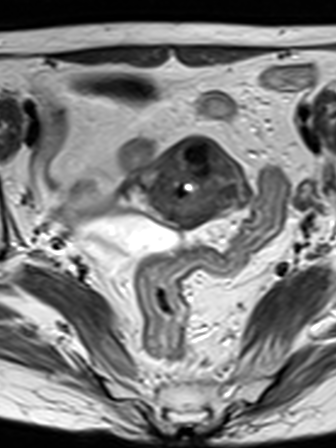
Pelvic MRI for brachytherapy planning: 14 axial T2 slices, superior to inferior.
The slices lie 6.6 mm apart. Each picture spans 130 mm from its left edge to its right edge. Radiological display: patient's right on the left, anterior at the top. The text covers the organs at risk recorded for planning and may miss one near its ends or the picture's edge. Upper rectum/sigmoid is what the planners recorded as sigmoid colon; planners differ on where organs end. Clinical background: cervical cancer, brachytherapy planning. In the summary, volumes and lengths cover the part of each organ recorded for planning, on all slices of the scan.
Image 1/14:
Organs at risk on this image: the upper rectum/sigmoid. The upper rectum/sigmoid is seen across the midline.
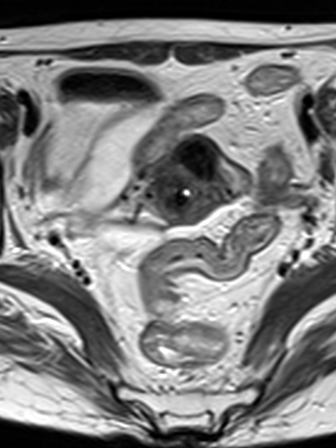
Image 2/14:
Organs at risk on this image: the upper rectum/sigmoid. The upper rectum/sigmoid is seen across the midline.
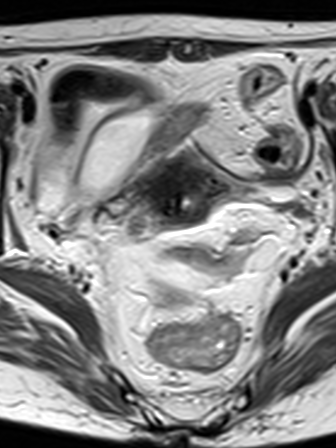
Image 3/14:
Organs at risk on this image: the rectum.
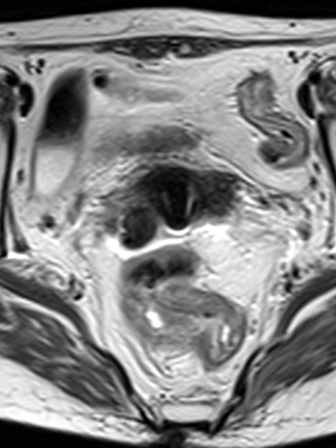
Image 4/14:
This slice includes the bladder and the rectum. The bladder measures 37 x 18 mm (width x depth). The rectum measures 50 x 47 mm (width x depth).
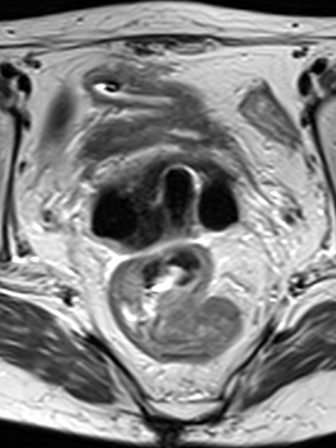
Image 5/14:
This slice includes the bladder and the rectum. The rectum measures 52 x 47 mm (width x depth).
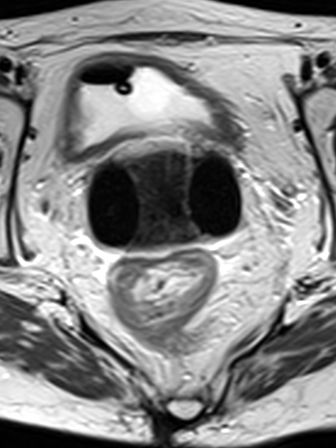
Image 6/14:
Organs at risk on this slice: the bladder and the rectum. The rectum measures 43 x 41 mm (width x depth). A gap of 40 mm separates the bladder from the rectum on this image.
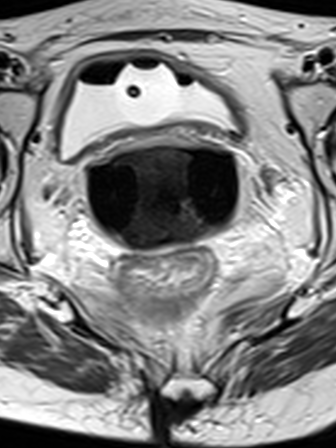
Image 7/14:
Organs at risk on this slice: the bladder and the rectum. A gap of 42 mm separates the bladder from the rectum on this image.
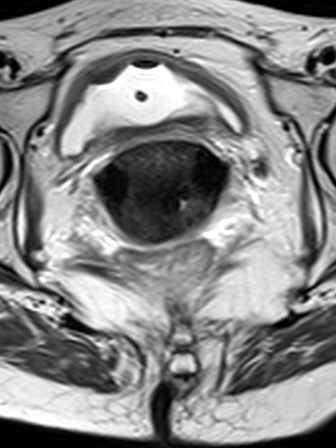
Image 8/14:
Organs at risk on this image: the bladder and the rectum.
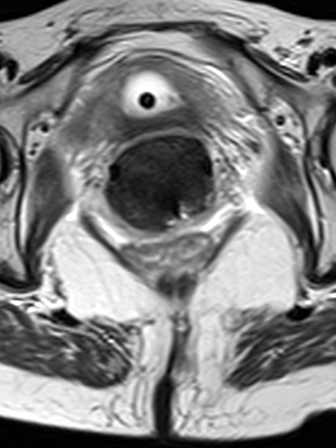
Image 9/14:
Organs at risk on this image: the bladder and the rectum. The rectum measures 38 x 24 mm (width x depth).
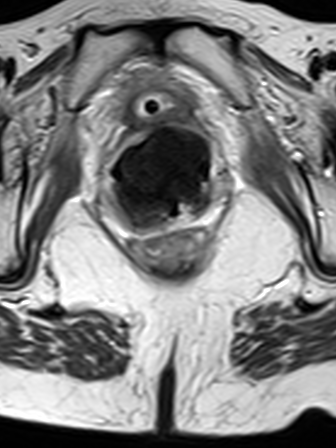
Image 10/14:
Organs at risk on this slice: the bladder and the rectum. The bladder measures 28 x 17 mm (width x depth). The rectum measures 33 x 19 mm (width x depth).
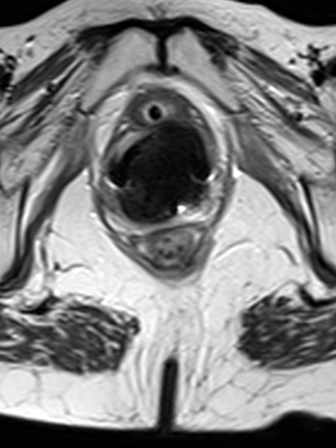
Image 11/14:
Organs at risk on this slice: the rectum. The rectum measures 30 x 18 mm (width x depth).
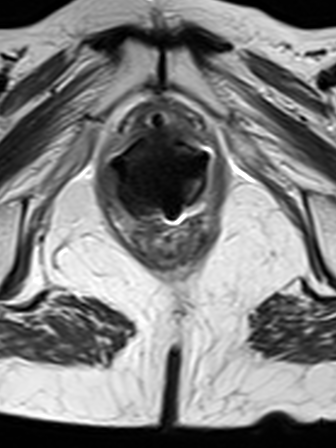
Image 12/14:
Organs at risk on this image: the rectum. The rectum is 29 x 17 mm in width and depth here.
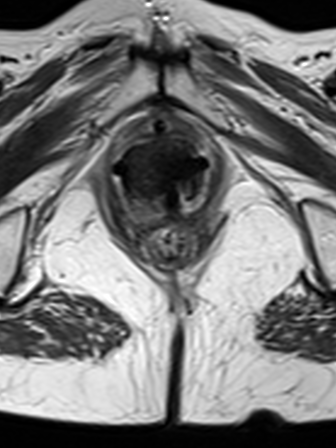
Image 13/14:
Organs at risk on this image: the rectum.
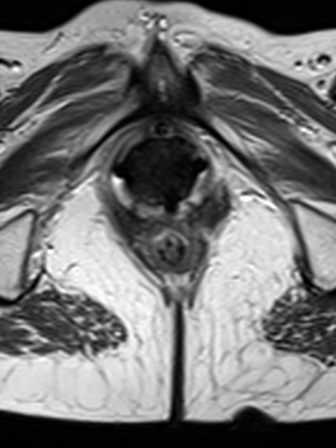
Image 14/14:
Organs at risk on this image: the rectum.
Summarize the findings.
Bladder, as recorded: about 63 mL, 4.6 cm tall. Rectum, recorded part: about 60 mL over 7.9 cm. The recorded part of the upper rectum/sigmoid is 1.6 cm tall, about 21 mL. The rectum is deepest on image 4 (47 mm front to back).